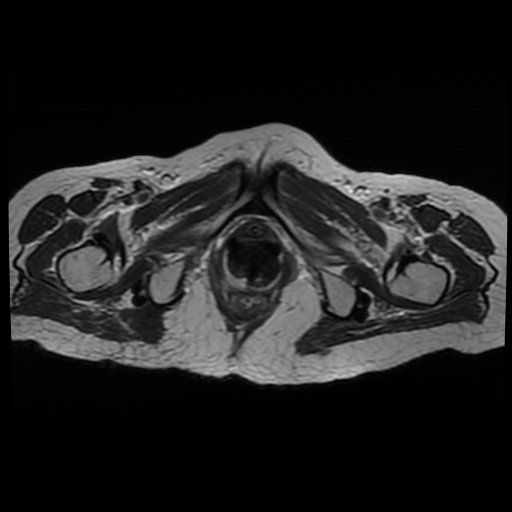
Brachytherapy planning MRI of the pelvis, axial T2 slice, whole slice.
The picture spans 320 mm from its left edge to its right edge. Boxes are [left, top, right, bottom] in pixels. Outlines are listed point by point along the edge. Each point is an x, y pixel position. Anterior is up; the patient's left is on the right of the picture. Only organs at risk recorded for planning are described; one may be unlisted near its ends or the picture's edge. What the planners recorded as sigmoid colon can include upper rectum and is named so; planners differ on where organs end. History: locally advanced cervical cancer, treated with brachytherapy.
The slice passes about 4 cm caudal to the center of the femoral heads. This slice includes the rectum. The rectum is 27 x 16 mm in width and depth here.
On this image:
- Rectum: outline 231,293 267,293 270,296 270,303 260,314 243,317 236,312 229,300 228,296